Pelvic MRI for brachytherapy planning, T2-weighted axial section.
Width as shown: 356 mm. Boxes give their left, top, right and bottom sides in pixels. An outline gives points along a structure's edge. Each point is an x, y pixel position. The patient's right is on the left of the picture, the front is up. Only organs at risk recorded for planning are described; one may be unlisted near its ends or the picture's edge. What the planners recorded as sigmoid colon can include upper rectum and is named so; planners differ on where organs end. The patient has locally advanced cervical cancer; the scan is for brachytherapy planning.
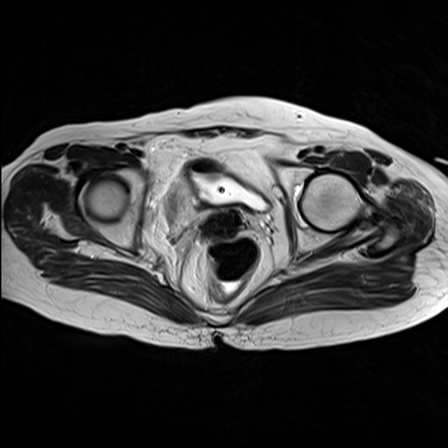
The slice passes near the center of the femoral heads. This slice includes the bladder, the rectum and both femoral heads. The bladder measures 70 x 43 mm (width x depth). The rectum measures 43 x 53 mm (width x depth).
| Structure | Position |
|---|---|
| bladder | outline (198, 158) (210, 158) (220, 163) (228, 172) (255, 188) (272, 206) (258, 212) (241, 203) (198, 209) (195, 195) (185, 175) (185, 163) |
| rectum | outline (240, 237) (256, 242) (261, 249) (259, 262) (248, 283) (238, 293) (223, 303) (217, 303) (209, 287) (209, 248) (213, 242) (231, 241) |
| right femoral head | outline (108, 179) (118, 182) (126, 191) (126, 202) (114, 217) (100, 217) (90, 210) (88, 196) (98, 182) |
| left femoral head | outline (321, 175) (343, 178) (364, 198) (364, 207) (359, 216) (336, 230) (315, 226) (301, 210) (304, 188) |